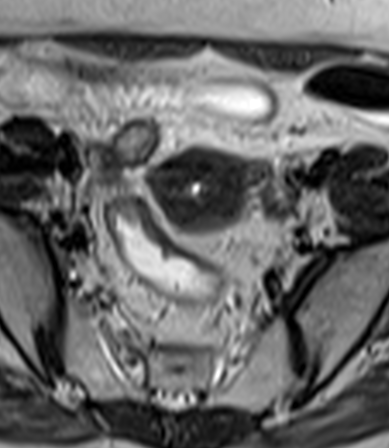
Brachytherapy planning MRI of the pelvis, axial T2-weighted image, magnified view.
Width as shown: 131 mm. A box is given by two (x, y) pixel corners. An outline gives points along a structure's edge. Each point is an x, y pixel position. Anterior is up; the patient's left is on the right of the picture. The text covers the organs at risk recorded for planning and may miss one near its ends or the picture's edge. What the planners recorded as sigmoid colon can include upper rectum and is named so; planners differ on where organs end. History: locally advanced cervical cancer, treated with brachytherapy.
This slice includes the upper rectum/sigmoid.
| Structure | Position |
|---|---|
| upper rectum/sigmoid | outline (125, 201) (135, 201) (149, 225) (170, 245) (218, 276) (218, 293) (211, 300) (173, 300) (132, 266) (101, 225) (101, 211) (108, 204) |